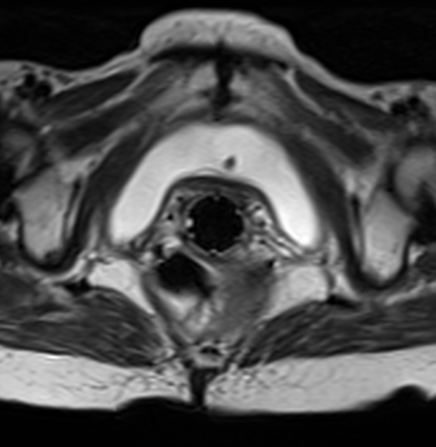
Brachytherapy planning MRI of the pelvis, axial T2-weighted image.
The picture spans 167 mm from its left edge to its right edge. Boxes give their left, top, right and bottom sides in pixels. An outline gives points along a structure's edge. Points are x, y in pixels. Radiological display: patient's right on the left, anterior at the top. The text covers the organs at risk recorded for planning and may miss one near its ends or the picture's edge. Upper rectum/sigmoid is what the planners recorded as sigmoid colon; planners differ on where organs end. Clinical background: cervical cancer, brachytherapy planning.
The rectum is 53 x 36 mm in width and depth here.
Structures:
- Bladder: box left=101, top=111, right=335, bottom=254
- Rectum: box left=141, top=240, right=279, bottom=332